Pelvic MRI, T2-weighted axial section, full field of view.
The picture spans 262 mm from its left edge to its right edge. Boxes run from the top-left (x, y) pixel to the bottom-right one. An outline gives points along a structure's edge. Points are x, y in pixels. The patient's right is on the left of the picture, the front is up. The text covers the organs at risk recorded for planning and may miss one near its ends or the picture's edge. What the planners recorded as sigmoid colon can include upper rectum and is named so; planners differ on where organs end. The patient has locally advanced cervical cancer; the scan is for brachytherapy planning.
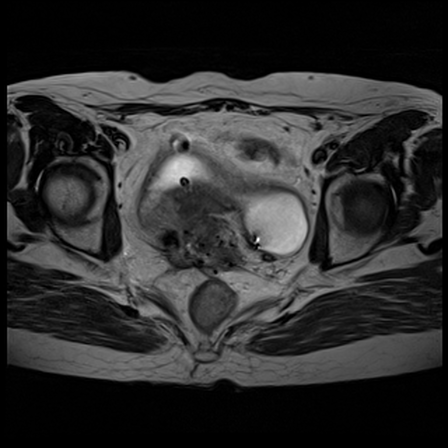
Level: about 2 cm above the center of the femoral heads. The urinary bladder is 98 x 66 mm in width and depth on this image.
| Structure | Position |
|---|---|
| urinary bladder | outline 174,146 200,154 224,171 237,188 282,186 296,195 307,213 301,249 293,256 259,249 251,242 242,220 203,191 164,193 149,213 142,213 142,185 149,170 |
| rectum | box (189, 279) to (234, 331) |
| right femoral head | box (41, 164) to (93, 220) |
| left femoral head | box (340, 185) to (384, 233) |